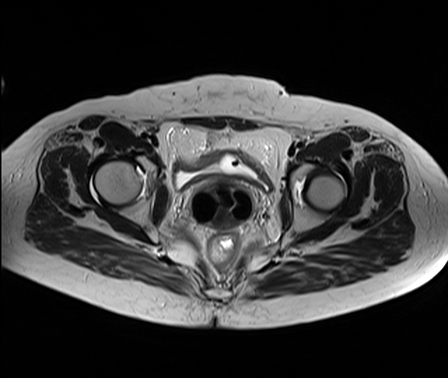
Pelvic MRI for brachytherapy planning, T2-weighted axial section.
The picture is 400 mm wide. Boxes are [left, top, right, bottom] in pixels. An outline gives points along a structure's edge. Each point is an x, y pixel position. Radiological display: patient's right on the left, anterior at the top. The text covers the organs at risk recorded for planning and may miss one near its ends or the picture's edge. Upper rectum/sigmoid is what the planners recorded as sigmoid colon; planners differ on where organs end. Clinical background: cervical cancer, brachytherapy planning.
Level: about 1.5 cm cranial to the center of the femoral heads. Organs at risk on this slice: the urinary bladder, the rectum and both femoral heads. The urinary bladder is 9.1 x 4.0 cm in width and depth on this image. A gap of 46 mm separates the urinary bladder from the rectum on this image.
[{"name": "urinary bladder", "at": "outline 214,149 240,149 254,156 270,178 272,189 266,192 238,177 220,172 195,178 177,191 171,184 171,171 175,160 181,157 191,164 198,161 207,150"}, {"name": "rectum", "at": "outline 217,233 234,233 238,237 235,252 228,265 221,270 207,259 207,244"}, {"name": "right femoral head", "at": "outline 112,160 121,160 129,163 140,178 139,189 130,198 122,202 108,202 100,195 95,188 95,175 98,170 104,164"}, {"name": "left femoral head", "at": "outline 326,172 332,172 342,182 342,196 335,205 319,207 311,199 310,185 317,175"}]